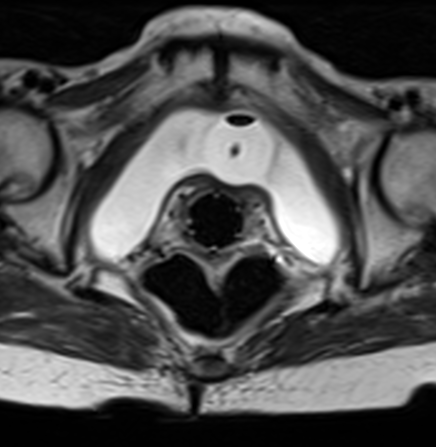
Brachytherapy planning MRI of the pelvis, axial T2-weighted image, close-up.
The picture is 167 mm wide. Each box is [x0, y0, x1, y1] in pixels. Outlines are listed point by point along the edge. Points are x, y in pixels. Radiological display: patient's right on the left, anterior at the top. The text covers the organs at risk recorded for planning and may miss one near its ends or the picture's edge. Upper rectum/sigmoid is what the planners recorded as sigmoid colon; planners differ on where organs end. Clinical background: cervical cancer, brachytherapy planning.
Organs at risk on this slice: the urinary bladder and the rectum. The urinary bladder measures 106 x 71 mm (width x depth). The urinary bladder and the rectum lie 5 mm apart at their closest.
Structures:
- Urinary bladder: box [78, 83, 352, 266]
- Rectum: box [136, 242, 294, 347]